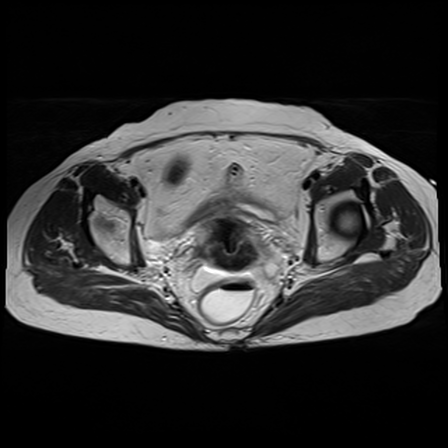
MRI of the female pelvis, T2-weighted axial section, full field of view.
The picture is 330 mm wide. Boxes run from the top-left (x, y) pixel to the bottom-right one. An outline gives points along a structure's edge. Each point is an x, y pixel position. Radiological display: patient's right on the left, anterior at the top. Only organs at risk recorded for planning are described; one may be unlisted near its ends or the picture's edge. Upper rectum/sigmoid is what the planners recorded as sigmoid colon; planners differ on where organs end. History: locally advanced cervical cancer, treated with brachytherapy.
The slice passes about 2 cm above the center of the femoral heads. The bladder is 71 x 47 mm in width and depth on this image. The rectum is 42 x 36 mm in width and depth here.
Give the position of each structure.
The bladder occupies outline 233,163 240,164 242,168 244,188 258,200 276,207 280,213 280,219 276,223 269,223 244,209 224,207 186,226 185,223 189,214 212,191 226,179 227,167.
The rectum lies at outline 237,276 252,276 256,280 249,304 228,324 209,324 200,315 200,298 205,289 221,277.
The left femoral head is seen at outline 342,210 354,210 360,217 359,224 350,231 342,230 339,227 339,214.